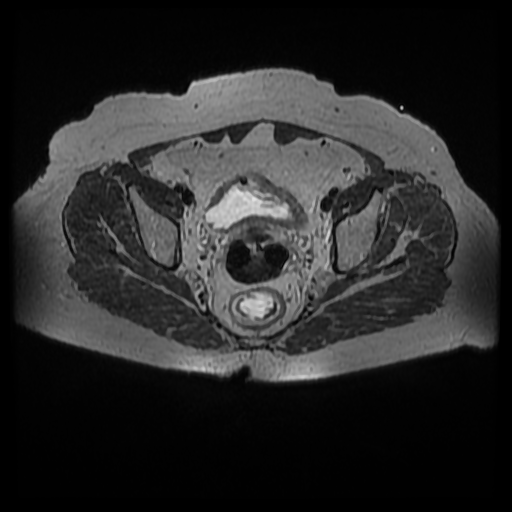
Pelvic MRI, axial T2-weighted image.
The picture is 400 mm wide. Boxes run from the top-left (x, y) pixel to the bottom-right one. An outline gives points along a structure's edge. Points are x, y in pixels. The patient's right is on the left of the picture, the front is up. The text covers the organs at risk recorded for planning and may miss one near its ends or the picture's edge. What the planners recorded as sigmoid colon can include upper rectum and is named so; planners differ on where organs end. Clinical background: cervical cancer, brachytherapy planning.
The slice passes about 2.5 cm cranial to the center of the femoral heads. Organs at risk on this image: the urinary bladder and the rectum.
[{"name": "urinary bladder", "at": "box (204, 172) to (308, 231)"}, {"name": "rectum", "at": "box (229, 288) to (284, 328)"}]